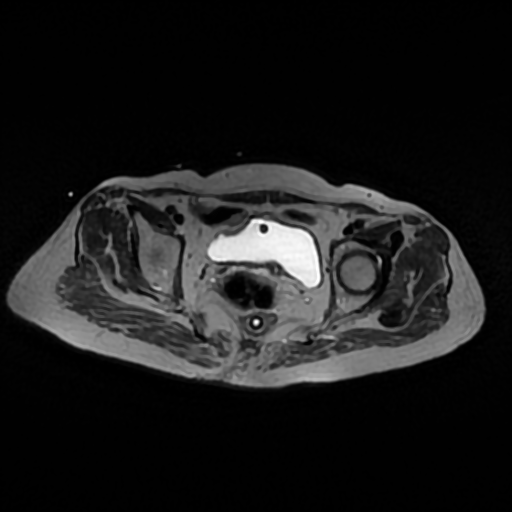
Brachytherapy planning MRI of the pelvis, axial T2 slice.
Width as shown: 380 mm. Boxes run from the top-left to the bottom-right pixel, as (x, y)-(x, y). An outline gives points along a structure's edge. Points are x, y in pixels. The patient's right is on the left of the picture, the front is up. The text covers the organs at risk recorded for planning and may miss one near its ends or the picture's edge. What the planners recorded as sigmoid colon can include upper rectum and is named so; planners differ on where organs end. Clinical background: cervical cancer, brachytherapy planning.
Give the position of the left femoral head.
Outline (353, 255) (368, 257) (374, 265) (375, 278) (370, 286) (365, 289) (352, 290) (342, 281) (342, 264).
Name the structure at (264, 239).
Urinary bladder.
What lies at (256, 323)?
Rectum.
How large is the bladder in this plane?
The urinary bladder is 8.7 x 5.7 cm in width and depth on this image.
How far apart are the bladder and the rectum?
The urinary bladder and the rectum lie 30 mm apart at their closest.
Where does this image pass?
This image is taken about 1 cm cranial to the center of the femoral heads.